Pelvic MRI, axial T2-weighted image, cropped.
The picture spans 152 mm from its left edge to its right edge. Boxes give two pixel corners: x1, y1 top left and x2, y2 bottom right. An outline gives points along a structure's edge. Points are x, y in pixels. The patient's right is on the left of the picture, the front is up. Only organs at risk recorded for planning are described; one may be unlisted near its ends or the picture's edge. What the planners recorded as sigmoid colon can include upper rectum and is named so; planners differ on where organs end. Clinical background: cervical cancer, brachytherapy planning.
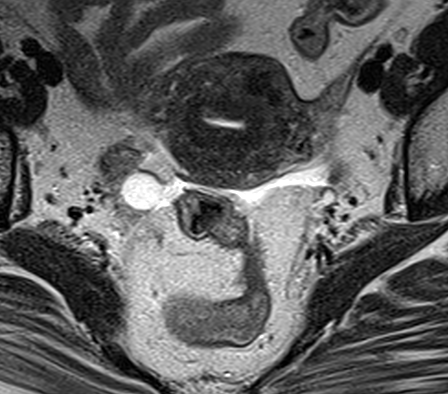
The upper rectum/sigmoid colon lies across the midline.
Positions:
- Upper rectum/sigmoid colon: outline 190,190 229,199 249,223 258,243 267,311 260,337 245,346 186,344 172,337 160,319 160,304 173,293 232,298 243,291 238,249 212,238 190,238 181,230 175,205